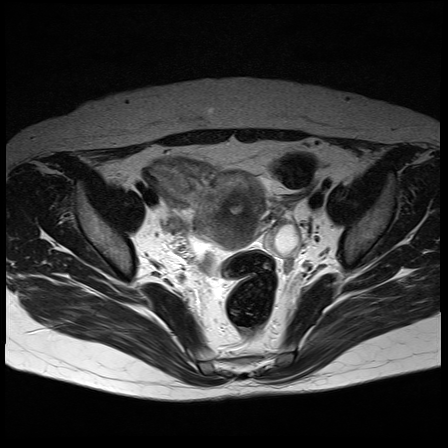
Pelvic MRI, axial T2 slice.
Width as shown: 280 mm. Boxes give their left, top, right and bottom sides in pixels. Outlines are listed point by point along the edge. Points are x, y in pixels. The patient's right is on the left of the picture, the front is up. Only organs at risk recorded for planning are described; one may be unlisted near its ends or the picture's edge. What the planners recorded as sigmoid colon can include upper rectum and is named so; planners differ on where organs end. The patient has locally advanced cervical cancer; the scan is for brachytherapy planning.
The slice passes about 4.5 cm above the center of the femoral heads. Organs at risk on this slice: the rectum. The rectum is 3.5 x 5.1 cm in width and depth here.
On this image:
- Rectum: box left=222, top=251, right=277, bottom=331